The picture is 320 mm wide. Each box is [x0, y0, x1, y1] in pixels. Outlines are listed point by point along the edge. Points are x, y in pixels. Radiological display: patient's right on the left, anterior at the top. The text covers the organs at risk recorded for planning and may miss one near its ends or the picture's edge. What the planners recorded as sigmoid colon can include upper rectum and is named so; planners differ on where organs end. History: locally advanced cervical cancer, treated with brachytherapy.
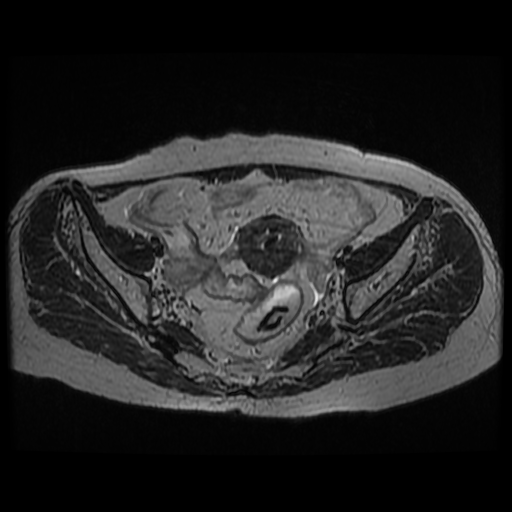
Pelvic MRI, T2-weighted axial section, whole slice.
This image is taken about 5 cm above the center of the femoral heads. Organs at risk on this slice: the upper rectum/sigmoid.
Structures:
- Upper rectum/sigmoid: box [235, 278, 304, 342]